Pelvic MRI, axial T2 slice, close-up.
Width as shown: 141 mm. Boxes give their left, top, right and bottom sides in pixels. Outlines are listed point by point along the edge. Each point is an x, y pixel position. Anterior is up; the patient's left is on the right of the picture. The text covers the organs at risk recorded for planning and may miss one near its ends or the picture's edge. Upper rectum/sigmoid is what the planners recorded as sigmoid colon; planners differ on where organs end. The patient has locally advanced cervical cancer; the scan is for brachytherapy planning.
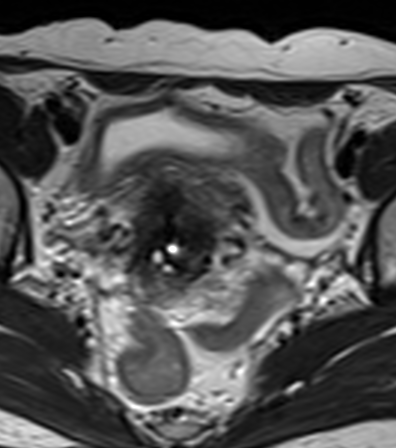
This slice cuts the upper rectum/sigmoid in two places.
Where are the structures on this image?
The urinary bladder is seen at box left=80, top=92, right=273, bottom=190.
The upper rectum/sigmoid (part 1) is seen at box left=119, top=310, right=187, bottom=392.
Upper rectum/sigmoid (part 2): outline (275, 269) (290, 278) (293, 293) (245, 341) (227, 350) (210, 350) (195, 335) (195, 329) (216, 323) (227, 326) (248, 302) (248, 284) (260, 272).